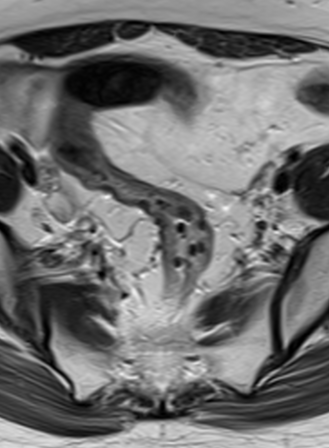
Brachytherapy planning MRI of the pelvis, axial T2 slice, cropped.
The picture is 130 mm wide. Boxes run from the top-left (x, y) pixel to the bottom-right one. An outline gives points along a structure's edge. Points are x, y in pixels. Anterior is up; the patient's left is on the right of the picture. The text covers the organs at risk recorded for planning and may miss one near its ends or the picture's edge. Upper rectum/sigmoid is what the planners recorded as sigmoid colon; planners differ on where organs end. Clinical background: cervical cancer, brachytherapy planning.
This slice includes the upper rectum/sigmoid. The upper rectum/sigmoid lies across the midline.
The upper rectum/sigmoid is seen at outline 64,102 89,111 93,134 118,167 203,209 212,225 212,245 189,290 162,294 165,267 158,227 144,209 122,203 106,189 87,187 51,156 49,124.